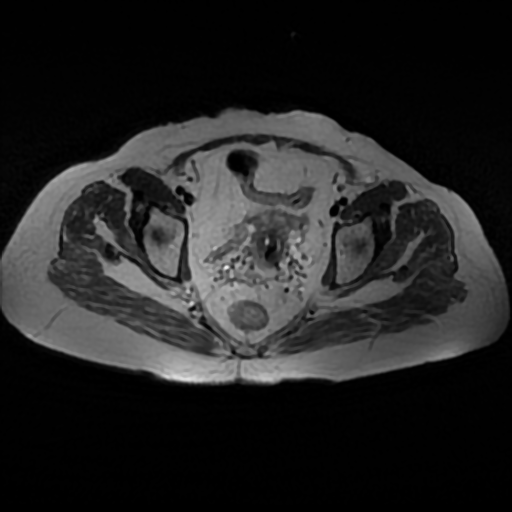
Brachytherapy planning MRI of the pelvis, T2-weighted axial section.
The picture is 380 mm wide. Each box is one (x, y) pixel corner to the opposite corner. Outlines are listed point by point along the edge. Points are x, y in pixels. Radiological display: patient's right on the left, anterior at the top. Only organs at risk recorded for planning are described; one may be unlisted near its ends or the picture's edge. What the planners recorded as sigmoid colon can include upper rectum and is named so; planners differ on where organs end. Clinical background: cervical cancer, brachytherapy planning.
The slice passes about 2 cm above the center of the femoral heads. Organs at risk on this slice: the bladder and the rectum. The bladder measures 79 x 39 mm (width x depth). The rectum measures 31 x 23 mm (width x depth).
[{"name": "bladder", "at": "outline 274,210 283,210 288,213 298,215 305,213 307,214 308,219 302,225 266,227 257,232 250,233 219,259 211,262 203,261 202,258 207,252 226,242 233,235 234,229 237,225 260,213"}, {"name": "rectum", "at": "box (226, 300) to (267, 330)"}]